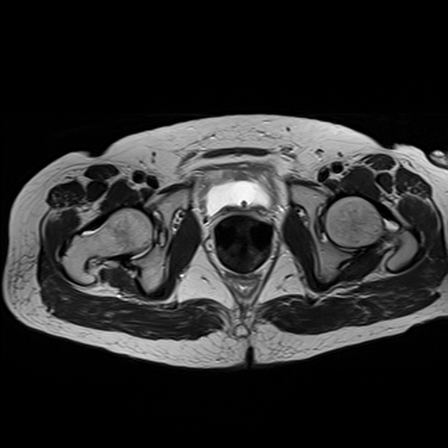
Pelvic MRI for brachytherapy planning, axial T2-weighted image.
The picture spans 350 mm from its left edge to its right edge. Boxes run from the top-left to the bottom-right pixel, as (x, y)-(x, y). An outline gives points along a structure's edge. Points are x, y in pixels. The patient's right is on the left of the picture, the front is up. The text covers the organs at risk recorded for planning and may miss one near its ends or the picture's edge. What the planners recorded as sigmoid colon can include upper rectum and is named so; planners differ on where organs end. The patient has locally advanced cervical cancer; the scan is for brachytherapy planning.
This image is taken about 1 cm caudal to the center of the femoral heads. This slice includes the bladder, the rectum and the left femoral head. The bladder is 59 x 46 mm in width and depth on this image.
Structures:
- Bladder: outline (230, 164) (262, 168) (272, 179) (273, 202) (268, 209) (224, 209) (205, 221) (199, 207) (203, 172) (217, 165)
- Rectum: outline (227, 273) (231, 276) (240, 277) (255, 277) (258, 280) (258, 284) (248, 296) (241, 296) (231, 289) (226, 282) (224, 276)
- Left femoral head: outline (345, 196) (363, 198) (378, 210) (382, 226) (373, 241) (360, 247) (339, 247) (329, 238) (326, 233) (329, 206)